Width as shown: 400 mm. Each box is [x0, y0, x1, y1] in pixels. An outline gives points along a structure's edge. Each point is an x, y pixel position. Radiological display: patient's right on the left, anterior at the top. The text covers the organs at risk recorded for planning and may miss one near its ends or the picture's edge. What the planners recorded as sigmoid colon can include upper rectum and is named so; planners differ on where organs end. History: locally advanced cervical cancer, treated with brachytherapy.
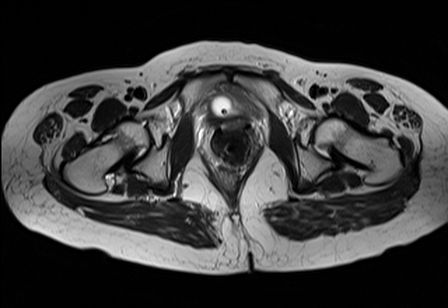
Brachytherapy planning MRI of the pelvis, axial T2 slice, whole slice.
Level: about 2 cm below the center of the femoral heads. Organs at risk on this slice: the urinary bladder and the rectum. The urinary bladder measures 3.6 x 3.5 cm (width x depth). The rectum measures 2.0 x 2.2 cm (width x depth).
Structures:
- Urinary bladder: box [206, 83, 245, 121]
- Rectum: box [216, 167, 237, 191]